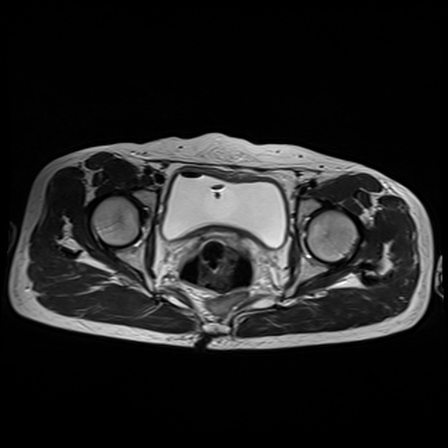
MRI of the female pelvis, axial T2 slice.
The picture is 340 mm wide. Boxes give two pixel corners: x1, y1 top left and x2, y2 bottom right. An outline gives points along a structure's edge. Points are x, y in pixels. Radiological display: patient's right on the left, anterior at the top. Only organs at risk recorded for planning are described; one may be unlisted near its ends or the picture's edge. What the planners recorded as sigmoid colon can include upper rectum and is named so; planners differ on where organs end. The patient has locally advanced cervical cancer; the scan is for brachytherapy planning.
This image is taken near the center of the femoral heads. The bladder is 97 x 62 mm in width and depth on this image. The rectum is 34 x 19 mm in width and depth here. The bladder and the rectum lie 38 mm apart at their closest.
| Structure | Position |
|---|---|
| bladder | box x1=161 y1=167 x2=287 y2=247 |
| rectum | box x1=204 y1=291 x2=248 y2=315 |
| right femoral head | box x1=92 y1=197 x2=139 y2=245 |
| left femoral head | box x1=308 y1=211 x2=357 y2=261 |